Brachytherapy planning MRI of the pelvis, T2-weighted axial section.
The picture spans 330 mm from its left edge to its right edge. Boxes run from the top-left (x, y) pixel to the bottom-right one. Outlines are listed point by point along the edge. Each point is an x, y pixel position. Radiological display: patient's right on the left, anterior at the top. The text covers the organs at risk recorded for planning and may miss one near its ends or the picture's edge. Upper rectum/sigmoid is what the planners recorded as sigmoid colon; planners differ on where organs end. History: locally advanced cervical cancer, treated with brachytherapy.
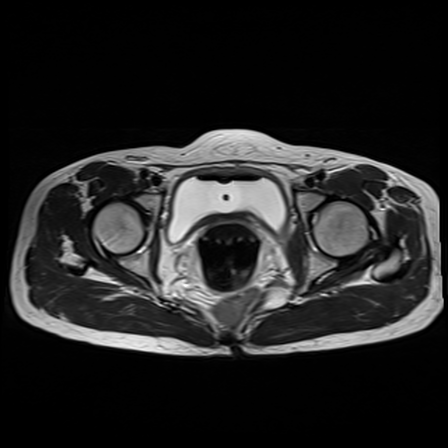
Level: near the center of the femoral heads. Organs at risk on this slice: the urinary bladder, the rectum and both femoral heads. The urinary bladder measures 90 x 56 mm (width x depth). The urinary bladder and the rectum lie 42 mm apart at their closest. In this plane the right femoral head is 38 mm across and the left 43 mm.
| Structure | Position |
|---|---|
| urinary bladder | outline 198,168 248,168 265,171 273,177 286,195 286,220 282,231 270,231 249,213 214,214 179,240 168,241 165,224 175,182 184,172 |
| rectum | outline 252,287 256,287 258,293 234,326 221,324 213,315 213,307 217,301 237,293 247,291 |
| right femoral head | outline 115,203 130,207 137,214 142,226 142,234 137,244 125,252 109,252 95,237 97,214 102,209 |
| left femoral head | outline 332,202 352,203 366,217 368,240 349,254 322,251 314,234 315,220 322,209 |